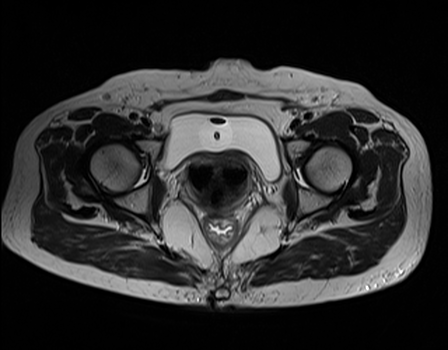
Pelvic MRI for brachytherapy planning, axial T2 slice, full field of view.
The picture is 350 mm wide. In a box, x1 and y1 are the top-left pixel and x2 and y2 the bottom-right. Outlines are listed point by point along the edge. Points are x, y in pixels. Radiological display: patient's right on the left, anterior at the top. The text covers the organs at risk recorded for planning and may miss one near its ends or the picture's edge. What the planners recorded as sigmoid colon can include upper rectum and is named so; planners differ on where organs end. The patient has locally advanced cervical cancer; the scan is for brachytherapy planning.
Level: about 1 cm above the center of the femoral heads. The rectum measures 2.7 x 2.4 cm (width x depth).
On this image:
- Bladder: box x1=160 y1=112 x2=282 y2=182
- Rectum: box x1=203 y1=216 x2=237 y2=245
- Right femoral head: box x1=90 y1=144 x2=142 y2=191
- Left femoral head: box x1=304 y1=146 x2=353 y2=189